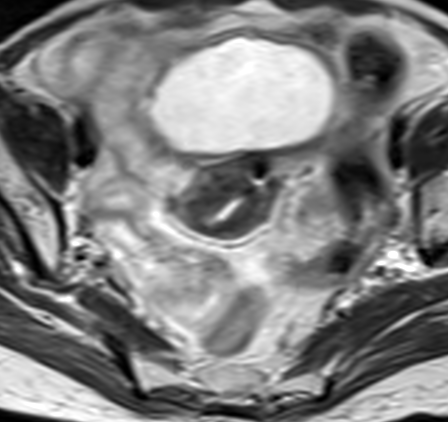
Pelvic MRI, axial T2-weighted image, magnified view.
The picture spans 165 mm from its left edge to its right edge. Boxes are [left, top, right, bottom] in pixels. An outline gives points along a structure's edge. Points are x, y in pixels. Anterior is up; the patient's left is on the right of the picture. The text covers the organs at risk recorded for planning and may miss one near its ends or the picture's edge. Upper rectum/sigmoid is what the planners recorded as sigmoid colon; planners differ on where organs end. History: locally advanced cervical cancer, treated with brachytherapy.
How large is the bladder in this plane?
The bladder is 73 x 43 mm in width and depth on this image.
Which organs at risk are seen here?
This slice includes the bladder and the upper rectum/sigmoid.
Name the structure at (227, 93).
Bladder.
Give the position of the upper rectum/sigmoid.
Box [78, 42, 396, 351].
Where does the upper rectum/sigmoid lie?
The upper rectum/sigmoid is seen across the midline.